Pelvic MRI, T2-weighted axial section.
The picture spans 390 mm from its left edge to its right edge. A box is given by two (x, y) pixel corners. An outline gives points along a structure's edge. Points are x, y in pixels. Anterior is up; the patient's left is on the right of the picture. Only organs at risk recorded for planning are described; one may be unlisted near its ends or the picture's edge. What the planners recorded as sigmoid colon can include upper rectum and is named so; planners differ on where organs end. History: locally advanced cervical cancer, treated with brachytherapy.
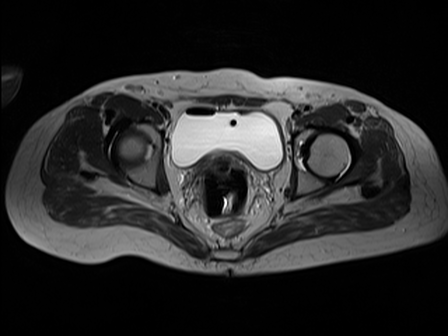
Level: about 1 cm above the center of the femoral heads. The urinary bladder measures 101 x 56 mm (width x depth). The urinary bladder and the rectum lie 45 mm apart at their closest.
The urinary bladder is seen at box (169, 108)-(285, 171).
The rectum is seen at box (210, 218)-(244, 237).
Right femoral head: box (118, 133)-(149, 163).
The left femoral head occupies box (308, 133)-(349, 175).